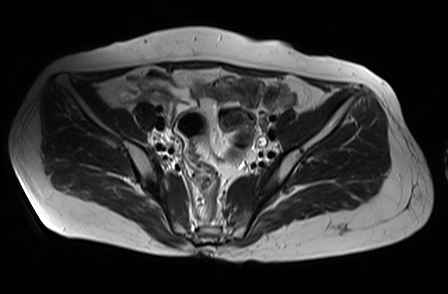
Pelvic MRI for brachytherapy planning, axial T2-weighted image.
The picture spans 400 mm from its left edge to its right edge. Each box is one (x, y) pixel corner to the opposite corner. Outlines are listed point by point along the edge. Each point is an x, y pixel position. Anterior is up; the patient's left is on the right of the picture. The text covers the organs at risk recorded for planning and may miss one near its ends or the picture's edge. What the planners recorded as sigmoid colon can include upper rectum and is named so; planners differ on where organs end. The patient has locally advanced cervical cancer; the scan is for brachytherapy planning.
This image is taken about 6 cm cranial to the center of the femoral heads. The upper rectum/sigmoid lies to the patient's right of the midline.
The upper rectum/sigmoid occupies outline 185,111 202,115 209,133 206,158 217,174 217,206 214,213 207,219 195,216 191,209 182,144 175,135 175,119 178,114.